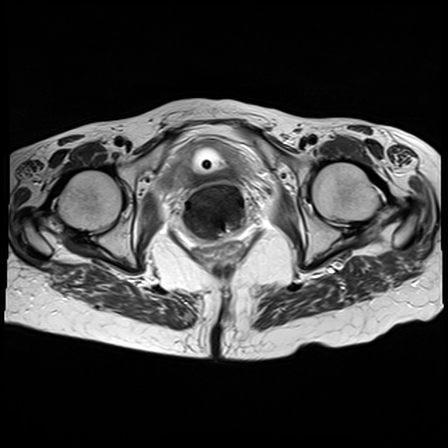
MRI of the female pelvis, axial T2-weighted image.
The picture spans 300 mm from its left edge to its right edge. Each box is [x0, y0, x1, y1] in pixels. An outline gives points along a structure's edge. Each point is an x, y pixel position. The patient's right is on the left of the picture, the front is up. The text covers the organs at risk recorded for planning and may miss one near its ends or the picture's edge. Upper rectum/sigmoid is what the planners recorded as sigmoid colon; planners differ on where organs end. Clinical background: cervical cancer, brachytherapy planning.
The slice passes about 0.5 cm caudal to the center of the femoral heads. Organs at risk on this image: the urinary bladder, the rectum and both femoral heads. The urinary bladder measures 62 x 35 mm (width x depth).
Structures:
- Urinary bladder: outline 206,139 217,139 233,147 247,160 249,172 240,182 223,178 203,185 163,189 158,185 160,177 177,154 189,142
- Rectum: outline 228,241 242,242 245,245 245,251 235,268 227,276 217,275 202,262 195,259 191,254 191,251 196,247 214,247
- Right femoral head: outline 83,171 108,175 121,192 118,216 111,223 91,230 67,224 59,210 59,199 67,182
- Left femoral head: outline 324,164 350,164 366,175 378,196 377,207 370,216 359,220 336,220 319,212 311,189